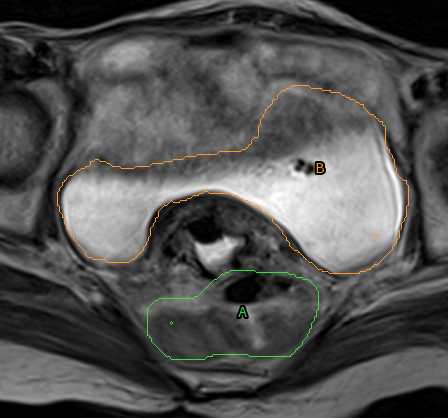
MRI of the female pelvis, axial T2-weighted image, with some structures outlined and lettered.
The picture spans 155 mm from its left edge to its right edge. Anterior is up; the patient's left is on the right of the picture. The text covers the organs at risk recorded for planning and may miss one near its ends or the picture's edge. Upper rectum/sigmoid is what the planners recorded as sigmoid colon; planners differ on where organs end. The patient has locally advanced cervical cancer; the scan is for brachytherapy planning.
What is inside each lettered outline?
A: upper rectum/sigmoid colon
B: urinary bladder
The upper rectum/sigmoid colon is seen across the midline. The upper rectum/sigmoid colon comes within 5 mm of the urinary bladder.